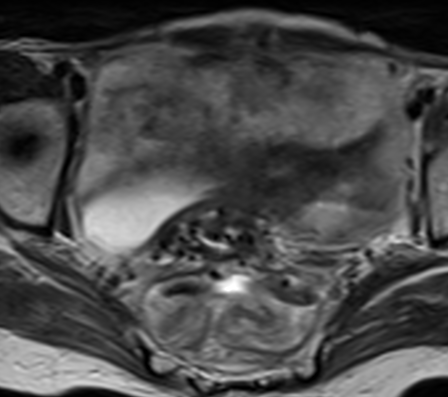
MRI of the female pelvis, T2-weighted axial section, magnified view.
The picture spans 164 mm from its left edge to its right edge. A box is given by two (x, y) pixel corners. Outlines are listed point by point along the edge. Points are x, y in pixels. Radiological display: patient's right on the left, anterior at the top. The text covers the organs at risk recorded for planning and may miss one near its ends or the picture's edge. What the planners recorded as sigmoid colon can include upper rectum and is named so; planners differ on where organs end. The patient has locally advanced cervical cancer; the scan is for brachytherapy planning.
The upper rectum/sigmoid colon is seen across the midline.
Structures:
- Urinary bladder: box (77, 167)-(224, 255)
- Upper rectum/sigmoid colon: box (137, 270)-(321, 353)